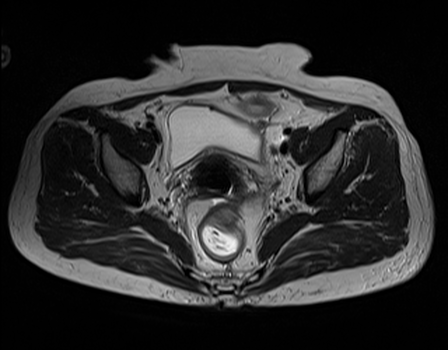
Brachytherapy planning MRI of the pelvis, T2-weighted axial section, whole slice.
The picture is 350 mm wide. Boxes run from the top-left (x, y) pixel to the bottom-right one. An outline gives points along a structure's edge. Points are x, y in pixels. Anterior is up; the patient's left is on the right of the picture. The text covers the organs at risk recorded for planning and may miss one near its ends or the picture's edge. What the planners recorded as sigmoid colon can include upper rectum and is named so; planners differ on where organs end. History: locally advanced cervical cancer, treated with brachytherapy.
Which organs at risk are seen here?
This slice includes the bladder and the rectum.
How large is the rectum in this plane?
The rectum is 36 x 43 mm in width and depth here.
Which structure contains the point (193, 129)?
Bladder.
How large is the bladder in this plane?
The bladder measures 74 x 50 mm (width x depth).
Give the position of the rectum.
Outline 214,206 235,206 242,214 242,245 227,259 209,256 199,240 199,223.